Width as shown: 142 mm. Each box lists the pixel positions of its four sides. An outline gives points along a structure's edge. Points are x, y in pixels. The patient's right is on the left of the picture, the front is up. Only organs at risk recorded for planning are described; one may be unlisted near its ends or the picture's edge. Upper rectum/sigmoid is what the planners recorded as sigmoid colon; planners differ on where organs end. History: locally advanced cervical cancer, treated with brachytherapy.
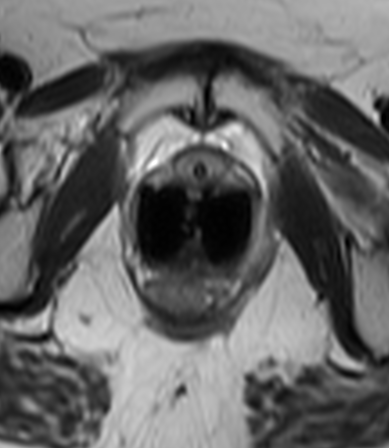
Brachytherapy planning MRI of the pelvis, T2-weighted axial section, close-up.
The rectum is 34 x 14 mm in width and depth here.
[{"name": "rectum", "at": "outline (152, 281) (213, 281) (228, 285) (235, 299) (220, 314) (210, 317) (177, 317) (145, 292)"}]